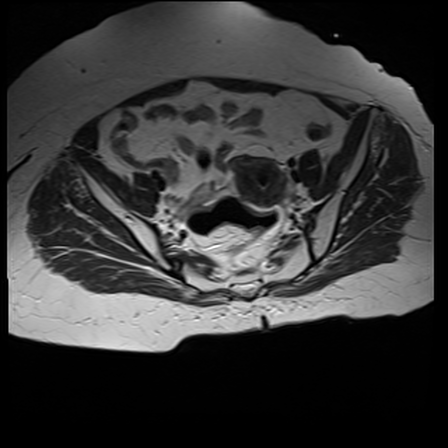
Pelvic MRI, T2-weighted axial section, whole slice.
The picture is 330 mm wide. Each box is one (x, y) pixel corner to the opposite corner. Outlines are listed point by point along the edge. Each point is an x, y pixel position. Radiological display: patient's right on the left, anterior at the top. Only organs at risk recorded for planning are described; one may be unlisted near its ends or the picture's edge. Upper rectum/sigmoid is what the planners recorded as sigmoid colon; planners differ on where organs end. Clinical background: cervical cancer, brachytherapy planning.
Level: about 6 cm above the center of the femoral heads. This slice includes the upper rectum/sigmoid. The upper rectum/sigmoid lies across the midline.
Upper rectum/sigmoid: box (188, 196) to (279, 236).